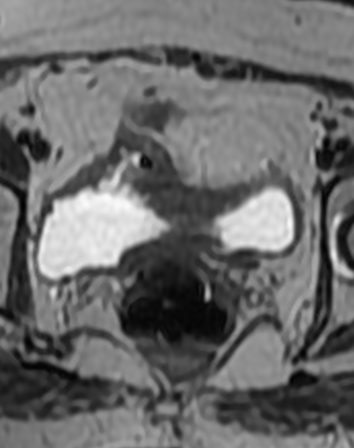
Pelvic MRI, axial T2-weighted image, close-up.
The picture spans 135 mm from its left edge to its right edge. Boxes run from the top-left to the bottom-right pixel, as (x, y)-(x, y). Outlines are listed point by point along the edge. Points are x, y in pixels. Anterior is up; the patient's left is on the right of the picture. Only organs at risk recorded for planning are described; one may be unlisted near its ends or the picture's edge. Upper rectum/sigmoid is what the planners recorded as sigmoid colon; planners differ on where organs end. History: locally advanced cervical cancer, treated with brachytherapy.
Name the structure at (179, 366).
Rectum.
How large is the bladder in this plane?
The bladder measures 103 x 70 mm (width x depth).
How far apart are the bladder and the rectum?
The bladder and the rectum lie 31 mm apart at their closest.
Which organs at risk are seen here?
This slice includes the bladder and the rectum.
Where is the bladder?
Outline (142, 101) (165, 101) (173, 111) (156, 130) (132, 117) (128, 132) (156, 144) (187, 183) (236, 187) (265, 165) (282, 165) (302, 216) (294, 243) (273, 253) (241, 255) (212, 245) (169, 245) (122, 269) (60, 282) (37, 277) (33, 255) (44, 200) (109, 148) (117, 109).